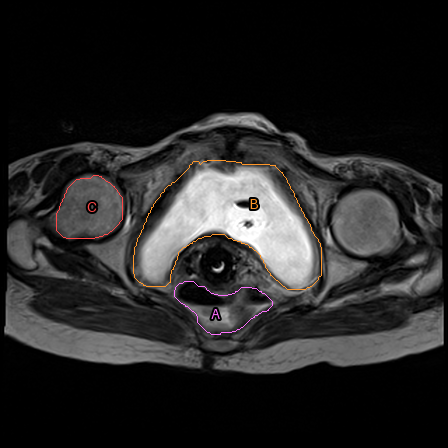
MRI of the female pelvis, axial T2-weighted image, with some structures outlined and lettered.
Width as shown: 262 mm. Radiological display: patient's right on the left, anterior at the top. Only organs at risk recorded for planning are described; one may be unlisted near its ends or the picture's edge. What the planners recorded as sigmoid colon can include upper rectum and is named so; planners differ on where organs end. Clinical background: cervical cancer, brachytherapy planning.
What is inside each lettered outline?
A: rectum
B: urinary bladder
C: right femoral head
The slice passes near the widest part of the femoral heads. The urinary bladder and the rectum lie 5 mm apart at their closest. On this section the femoral heads are 4.4 cm (right) and 4.2 cm (left) across.